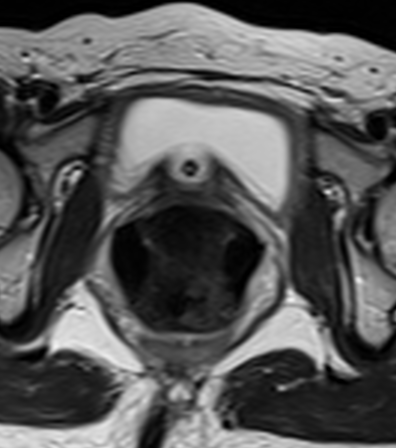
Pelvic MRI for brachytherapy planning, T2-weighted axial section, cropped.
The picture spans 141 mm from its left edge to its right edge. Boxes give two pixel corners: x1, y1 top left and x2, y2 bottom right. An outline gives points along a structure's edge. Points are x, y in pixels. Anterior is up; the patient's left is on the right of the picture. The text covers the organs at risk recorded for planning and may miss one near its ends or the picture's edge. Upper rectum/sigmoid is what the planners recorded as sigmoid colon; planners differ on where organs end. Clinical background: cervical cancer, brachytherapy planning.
The urinary bladder is 6.8 x 4.6 cm in width and depth on this image. The rectum is 3.2 x 1.1 cm in width and depth here. A gap of 46 mm separates the urinary bladder from the rectum on this image.
[{"name": "urinary bladder", "at": "outline 156,87 210,87 287,108 293,177 281,210 266,210 222,165 210,180 180,183 159,162 123,195 111,195 105,171 123,114 135,96"}, {"name": "rectum", "at": "outline 225,335 230,338 230,344 225,350 210,359 198,359 195,362 174,362 144,350 144,344 147,341 153,341 156,344 210,344 213,341 219,341"}]